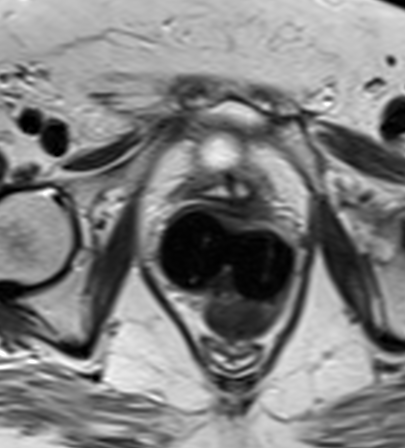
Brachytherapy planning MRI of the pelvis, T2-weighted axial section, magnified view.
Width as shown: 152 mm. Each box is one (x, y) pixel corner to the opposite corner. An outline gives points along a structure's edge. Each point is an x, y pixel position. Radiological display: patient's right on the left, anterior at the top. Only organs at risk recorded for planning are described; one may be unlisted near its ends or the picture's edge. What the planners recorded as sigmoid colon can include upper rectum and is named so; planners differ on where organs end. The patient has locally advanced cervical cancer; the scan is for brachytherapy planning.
This slice includes the bladder and the rectum.
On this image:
- Bladder: box (186, 125) to (246, 191)
- Rectum: box (204, 343) to (261, 371)